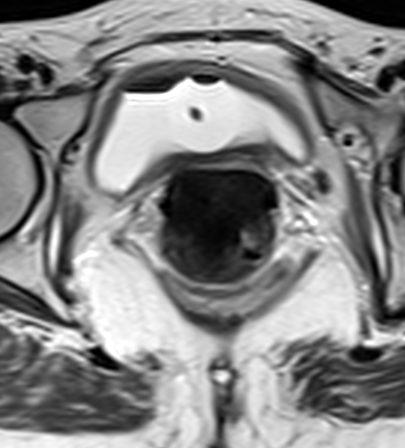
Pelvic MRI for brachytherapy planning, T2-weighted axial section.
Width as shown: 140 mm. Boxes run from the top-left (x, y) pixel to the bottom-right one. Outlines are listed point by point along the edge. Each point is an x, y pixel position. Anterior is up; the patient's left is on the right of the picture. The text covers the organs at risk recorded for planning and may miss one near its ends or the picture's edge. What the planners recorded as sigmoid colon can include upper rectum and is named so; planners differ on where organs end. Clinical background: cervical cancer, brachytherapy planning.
The urinary bladder is 7.7 x 4.7 cm in width and depth on this image. The rectum is 4.6 x 2.6 cm in width and depth here. The urinary bladder and the rectum lie 32 mm apart at their closest.
The urinary bladder occupies box (90, 60) to (312, 196).
The rectum occupies outline 278,255 287,255 293,261 290,284 273,302 228,326 210,326 204,320 195,320 162,284 168,275 174,275 189,287 228,290 258,278.